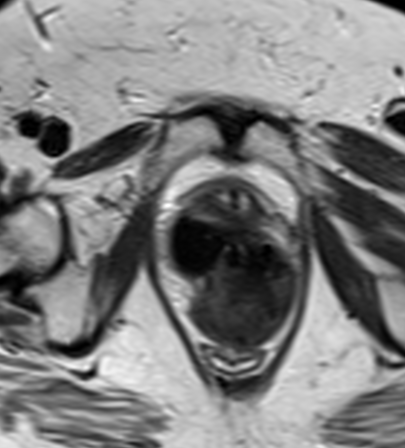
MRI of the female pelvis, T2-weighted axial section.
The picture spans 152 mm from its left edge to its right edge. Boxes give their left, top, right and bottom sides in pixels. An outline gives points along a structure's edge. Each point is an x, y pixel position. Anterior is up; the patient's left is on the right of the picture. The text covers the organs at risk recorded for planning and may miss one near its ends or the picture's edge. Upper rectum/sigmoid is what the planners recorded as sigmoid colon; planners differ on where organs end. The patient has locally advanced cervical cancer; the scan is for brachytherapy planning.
The rectum measures 21 x 10 mm (width x depth).
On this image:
- Rectum: outline (216, 347) (228, 347) (231, 350) (245, 350) (251, 347) (257, 350) (260, 361) (257, 367) (251, 370) (225, 370) (210, 364) (207, 359) (210, 350)